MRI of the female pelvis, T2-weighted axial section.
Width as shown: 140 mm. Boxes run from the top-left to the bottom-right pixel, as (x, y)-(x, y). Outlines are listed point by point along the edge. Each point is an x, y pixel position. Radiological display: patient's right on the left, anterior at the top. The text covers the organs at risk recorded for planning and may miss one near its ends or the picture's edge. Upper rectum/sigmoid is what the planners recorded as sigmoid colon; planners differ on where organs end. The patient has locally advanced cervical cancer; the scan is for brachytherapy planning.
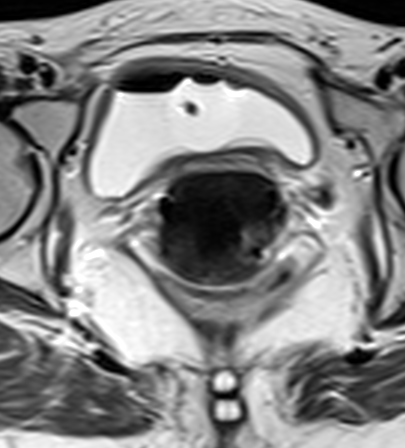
Organs at risk on this slice: the bladder and the rectum. A gap of 30 mm separates the bladder from the rectum on this image.
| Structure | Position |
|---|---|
| bladder | outline (141, 58) (210, 64) (270, 85) (308, 120) (311, 159) (296, 165) (270, 150) (237, 147) (174, 159) (120, 198) (93, 195) (88, 150) (99, 105) (114, 76) |
| rectum | outline (293, 252) (302, 258) (302, 264) (287, 290) (258, 317) (234, 326) (216, 326) (195, 317) (159, 284) (165, 275) (171, 275) (189, 290) (219, 293) (243, 287) (281, 267) |